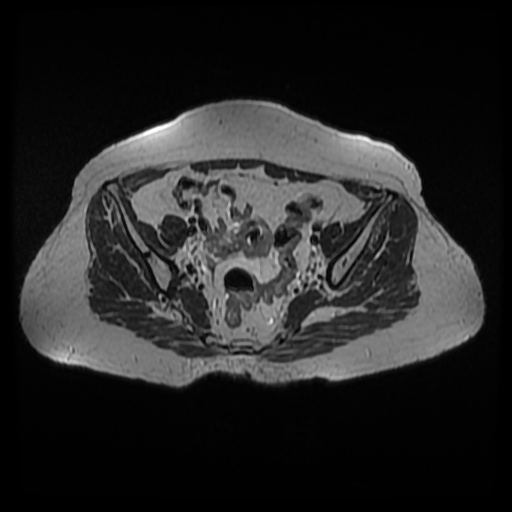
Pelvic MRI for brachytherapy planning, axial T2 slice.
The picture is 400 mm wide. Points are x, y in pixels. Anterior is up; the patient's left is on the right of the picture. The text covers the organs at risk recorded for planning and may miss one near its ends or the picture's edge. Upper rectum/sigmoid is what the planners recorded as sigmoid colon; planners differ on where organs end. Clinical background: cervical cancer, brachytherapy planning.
This image is taken about 5 cm cranial to the center of the femoral heads. The upper rectum/sigmoid colon is seen across the midline.
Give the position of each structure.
The upper rectum/sigmoid colon lies at (241, 288).